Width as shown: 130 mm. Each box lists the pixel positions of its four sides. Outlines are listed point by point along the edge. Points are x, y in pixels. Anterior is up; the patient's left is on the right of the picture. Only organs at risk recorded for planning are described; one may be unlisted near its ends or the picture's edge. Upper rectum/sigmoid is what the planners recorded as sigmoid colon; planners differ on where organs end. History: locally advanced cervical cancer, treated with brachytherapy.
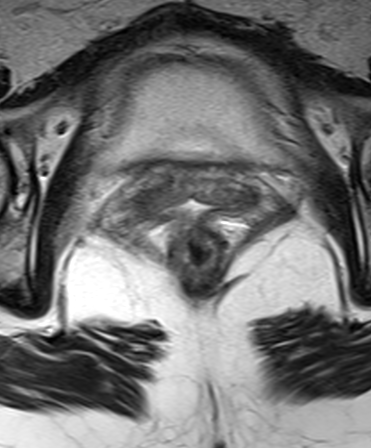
MRI of the female pelvis, T2-weighted axial section.
The urinary bladder is 71 x 41 mm in width and depth on this image. The rectum measures 22 x 25 mm (width x depth). A gap of 22 mm separates the urinary bladder from the rectum on this image.
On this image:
- Urinary bladder: box left=96, top=55, right=297, bottom=172
- Rectum: box left=168, top=225, right=229, bottom=296